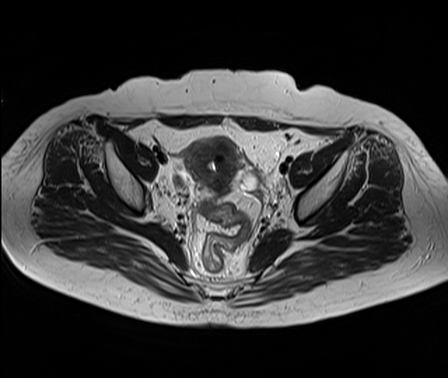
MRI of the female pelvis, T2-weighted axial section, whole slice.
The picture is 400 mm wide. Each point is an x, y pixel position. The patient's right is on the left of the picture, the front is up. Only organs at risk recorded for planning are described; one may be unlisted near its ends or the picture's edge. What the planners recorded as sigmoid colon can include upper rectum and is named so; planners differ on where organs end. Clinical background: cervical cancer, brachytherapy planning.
This image is taken about 4.5 cm cranial to the center of the femoral heads. This slice includes the upper rectum/sigmoid. The upper rectum/sigmoid is seen across the midline.
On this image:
- Upper rectum/sigmoid: (226, 213)